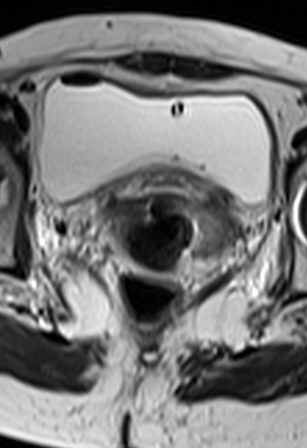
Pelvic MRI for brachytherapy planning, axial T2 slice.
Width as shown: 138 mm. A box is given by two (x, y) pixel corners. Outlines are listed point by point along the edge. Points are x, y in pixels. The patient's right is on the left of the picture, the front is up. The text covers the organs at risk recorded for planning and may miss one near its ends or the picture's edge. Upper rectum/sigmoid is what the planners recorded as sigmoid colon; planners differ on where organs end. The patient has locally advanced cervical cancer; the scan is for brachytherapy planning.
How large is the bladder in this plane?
The bladder measures 10.8 x 6.1 cm (width x depth).
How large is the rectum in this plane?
The rectum is 3.0 x 3.1 cm in width and depth here.
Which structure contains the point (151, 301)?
Rectum.
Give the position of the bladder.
Outline (65, 73) (87, 73) (137, 93) (259, 95) (276, 140) (273, 201) (248, 206) (201, 173) (181, 168) (131, 173) (68, 201) (48, 198) (40, 181) (43, 95).
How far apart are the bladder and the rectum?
A gap of 39 mm separates the bladder from the rectum on this image.